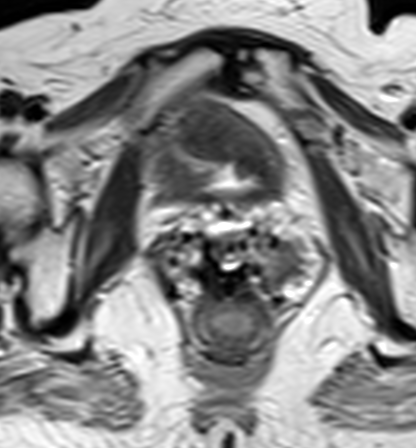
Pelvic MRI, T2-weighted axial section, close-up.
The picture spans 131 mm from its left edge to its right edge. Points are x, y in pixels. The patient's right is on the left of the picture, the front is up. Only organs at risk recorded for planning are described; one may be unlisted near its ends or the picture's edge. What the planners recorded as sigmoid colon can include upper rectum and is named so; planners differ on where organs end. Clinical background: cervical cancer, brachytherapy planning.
Organs at risk on this slice: the urinary bladder and the rectum. The rectum is 23 x 17 mm in width and depth here.
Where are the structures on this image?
Urinary bladder: (210, 153).
Rectum: (235, 324).